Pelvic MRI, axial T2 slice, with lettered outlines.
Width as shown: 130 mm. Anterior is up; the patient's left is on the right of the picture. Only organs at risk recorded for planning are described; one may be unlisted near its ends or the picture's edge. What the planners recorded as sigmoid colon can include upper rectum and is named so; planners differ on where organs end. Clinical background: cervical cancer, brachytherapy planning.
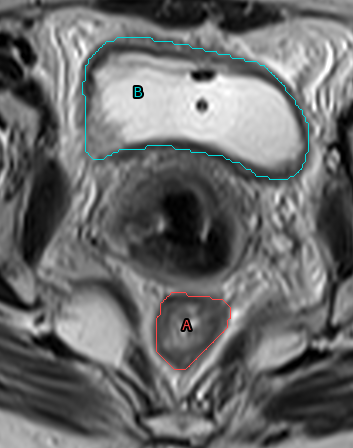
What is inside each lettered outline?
A: rectum
B: urinary bladder
The urinary bladder and the rectum lie 48 mm apart at their closest.